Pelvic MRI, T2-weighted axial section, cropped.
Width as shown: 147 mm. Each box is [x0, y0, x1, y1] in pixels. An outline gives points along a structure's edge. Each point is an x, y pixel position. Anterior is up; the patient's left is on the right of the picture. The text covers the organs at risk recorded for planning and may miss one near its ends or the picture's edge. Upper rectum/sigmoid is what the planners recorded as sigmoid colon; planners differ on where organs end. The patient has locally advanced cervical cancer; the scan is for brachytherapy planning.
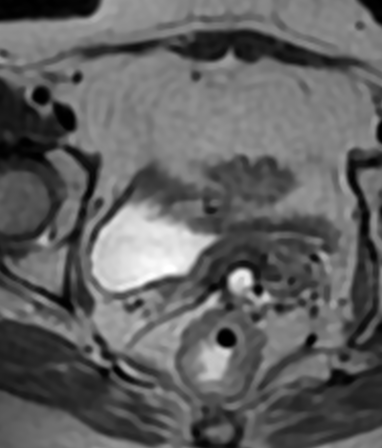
The bladder is 54 x 50 mm in width and depth on this image. The bladder and the rectum lie 17 mm apart at their closest.
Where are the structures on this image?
The bladder is seen at outline 147,165 223,196 227,212 220,237 180,278 127,294 106,292 88,271 88,243.
The rectum occupies outline 208,312 241,316 261,335 247,381 233,396 198,394 178,369 180,337.